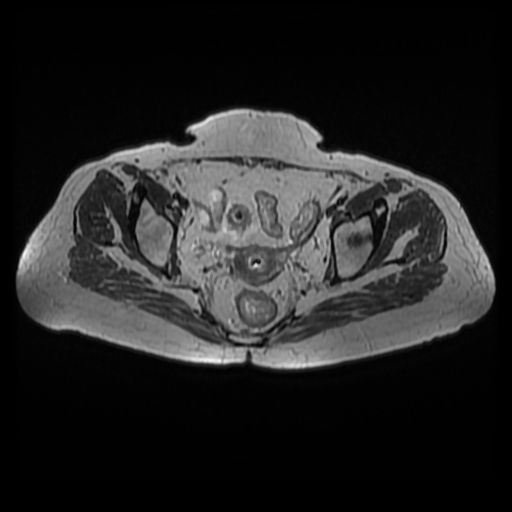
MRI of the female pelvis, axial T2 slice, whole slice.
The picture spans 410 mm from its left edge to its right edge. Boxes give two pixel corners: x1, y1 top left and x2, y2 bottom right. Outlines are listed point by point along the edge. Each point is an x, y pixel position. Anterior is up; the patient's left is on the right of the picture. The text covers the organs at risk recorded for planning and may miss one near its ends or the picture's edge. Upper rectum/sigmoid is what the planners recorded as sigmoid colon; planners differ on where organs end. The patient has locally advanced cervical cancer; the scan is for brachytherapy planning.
This image is taken about 2 cm cranial to the center of the femoral heads. This slice includes the urinary bladder and the rectum. The rectum measures 3.4 x 3.0 cm (width x depth). The urinary bladder appears as two separate parts on this slice.
The urinary bladder (part 1) occupies box x1=192 y1=247 x2=204 y2=256.
The urinary bladder (part 2) is seen at box x1=227 y1=205 x2=250 y2=226.
The rectum is seen at box x1=235 y1=289 x2=277 y2=326.